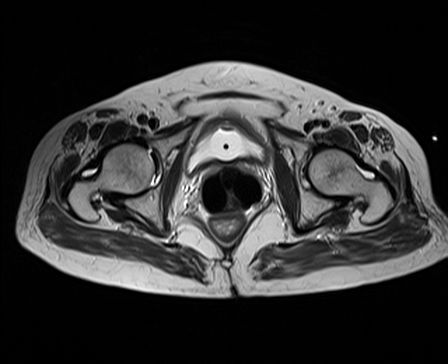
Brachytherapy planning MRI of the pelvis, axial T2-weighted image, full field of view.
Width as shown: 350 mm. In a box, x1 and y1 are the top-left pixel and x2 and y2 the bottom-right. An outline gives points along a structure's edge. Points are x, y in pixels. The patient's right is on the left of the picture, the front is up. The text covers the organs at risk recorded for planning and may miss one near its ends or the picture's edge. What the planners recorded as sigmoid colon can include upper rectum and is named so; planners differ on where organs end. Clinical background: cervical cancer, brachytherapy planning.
Level: about 1 cm caudal to the center of the femoral heads. The urinary bladder is 6.6 x 5.0 cm in width and depth on this image. The rectum is 3.0 x 2.1 cm in width and depth here.
Urinary bladder: outline 226,111 237,114 251,126 268,149 268,157 263,161 247,160 240,156 233,160 213,158 199,164 188,174 185,171 188,157 205,123 212,116.
The rectum is seen at outline 233,216 241,216 244,219 244,224 230,241 223,241 213,231 207,220 210,217.